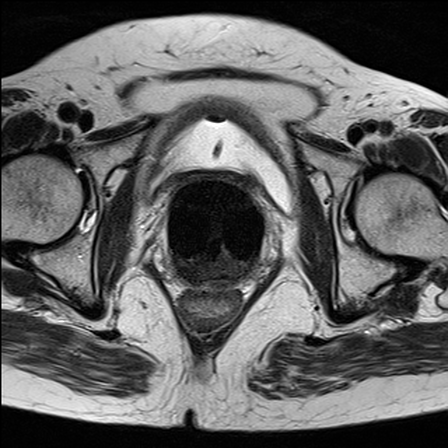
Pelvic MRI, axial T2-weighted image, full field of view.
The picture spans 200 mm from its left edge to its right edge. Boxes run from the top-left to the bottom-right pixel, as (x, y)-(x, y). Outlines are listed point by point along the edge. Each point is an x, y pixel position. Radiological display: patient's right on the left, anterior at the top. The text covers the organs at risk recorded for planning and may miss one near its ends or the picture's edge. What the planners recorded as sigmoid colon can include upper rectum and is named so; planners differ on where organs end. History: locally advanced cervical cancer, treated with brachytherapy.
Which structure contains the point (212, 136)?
Bladder.
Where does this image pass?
Level: about 1.5 cm caudal to the center of the femoral heads.
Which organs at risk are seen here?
Organs at risk on this slice: the bladder and the rectum.
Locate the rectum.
Box (176, 287)-(241, 332).
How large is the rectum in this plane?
The rectum measures 29 x 21 mm (width x depth).